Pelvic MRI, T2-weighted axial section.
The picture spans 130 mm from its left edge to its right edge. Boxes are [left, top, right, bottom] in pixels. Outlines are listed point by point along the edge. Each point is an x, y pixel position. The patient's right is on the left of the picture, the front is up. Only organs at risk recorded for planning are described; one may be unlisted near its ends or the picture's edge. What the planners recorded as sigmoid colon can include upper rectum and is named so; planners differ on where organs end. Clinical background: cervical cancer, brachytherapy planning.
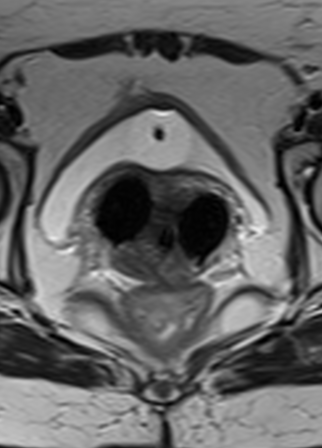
The rectum measures 35 x 30 mm (width x depth). The urinary bladder and the rectum lie 29 mm apart at their closest.
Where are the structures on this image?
The urinary bladder is seen at outline 143,93 180,98 227,148 269,209 264,230 248,225 230,188 209,172 180,164 148,169 127,159 90,182 61,246 46,238 38,222 40,196 64,154 96,122.
The rectum lies at outline 188,283 209,288 209,306 167,354 159,354 127,317 125,298 138,288.